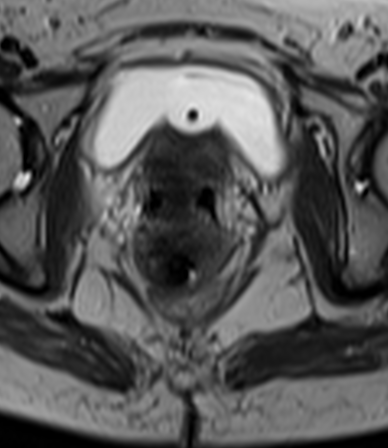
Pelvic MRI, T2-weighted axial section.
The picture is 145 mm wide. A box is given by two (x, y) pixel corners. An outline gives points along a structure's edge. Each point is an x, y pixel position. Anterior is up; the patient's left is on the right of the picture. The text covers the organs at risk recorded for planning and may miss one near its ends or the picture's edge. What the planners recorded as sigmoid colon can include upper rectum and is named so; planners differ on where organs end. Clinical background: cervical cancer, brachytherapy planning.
Organs at risk on this slice: the urinary bladder and the rectum. The urinary bladder is 7.8 x 4.4 cm in width and depth on this image.
The urinary bladder occupies box (81, 59)-(289, 175).
The rectum occupies box (150, 283)-(224, 321).